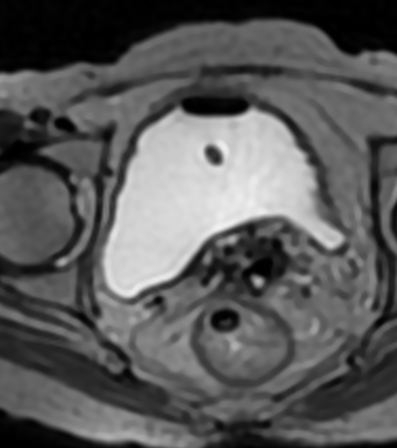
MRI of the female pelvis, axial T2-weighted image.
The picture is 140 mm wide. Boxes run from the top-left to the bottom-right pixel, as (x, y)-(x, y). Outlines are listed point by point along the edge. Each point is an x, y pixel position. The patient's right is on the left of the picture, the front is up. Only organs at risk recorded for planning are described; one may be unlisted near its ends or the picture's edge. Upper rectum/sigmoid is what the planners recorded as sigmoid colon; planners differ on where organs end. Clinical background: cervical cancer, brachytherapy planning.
This slice includes the urinary bladder and the rectum. The urinary bladder measures 88 x 75 mm (width x depth). The rectum measures 33 x 32 mm (width x depth). A gap of 13 mm separates the urinary bladder from the rectum on this image.
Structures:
- Urinary bladder: outline (175, 89) (253, 97) (301, 124) (330, 171) (345, 242) (326, 253) (292, 221) (257, 215) (223, 229) (175, 280) (133, 299) (114, 295) (101, 276) (101, 234) (118, 169) (152, 103)
- Rectum: outline (217, 295) (248, 299) (278, 313) (290, 332) (286, 358) (246, 383) (211, 372) (198, 351) (198, 328)